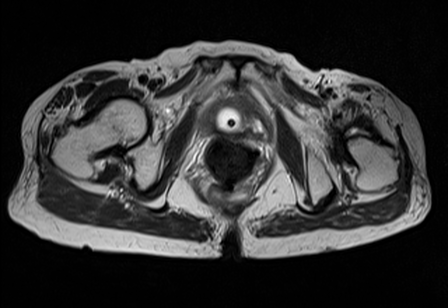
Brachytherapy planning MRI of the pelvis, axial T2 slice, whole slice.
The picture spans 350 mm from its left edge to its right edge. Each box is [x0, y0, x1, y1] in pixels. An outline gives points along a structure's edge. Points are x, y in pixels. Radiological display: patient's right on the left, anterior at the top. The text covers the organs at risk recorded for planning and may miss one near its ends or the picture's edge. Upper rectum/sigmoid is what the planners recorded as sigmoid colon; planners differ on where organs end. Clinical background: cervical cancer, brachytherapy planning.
The slice passes about 2 cm caudal to the center of the femoral heads. The urinary bladder measures 54 x 28 mm (width x depth).
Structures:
- Urinary bladder: box [200, 98, 268, 133]
- Rectum: box [209, 183, 251, 209]